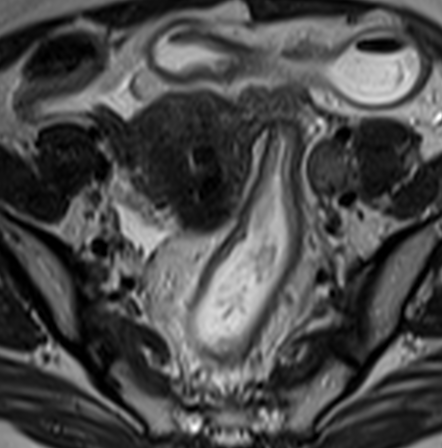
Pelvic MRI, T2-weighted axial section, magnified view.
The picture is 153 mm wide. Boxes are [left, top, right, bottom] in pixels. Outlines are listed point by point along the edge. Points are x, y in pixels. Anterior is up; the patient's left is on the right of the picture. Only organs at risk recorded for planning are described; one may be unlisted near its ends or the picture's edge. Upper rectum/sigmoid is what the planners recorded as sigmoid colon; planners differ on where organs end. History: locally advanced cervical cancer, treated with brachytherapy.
The upper rectum/sigmoid colon is seen across the midline.
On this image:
- Upper rectum/sigmoid colon: box [189, 120, 299, 362]